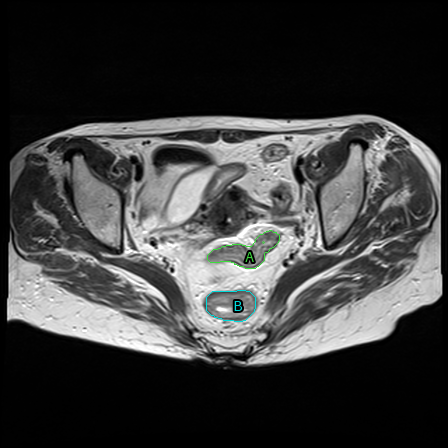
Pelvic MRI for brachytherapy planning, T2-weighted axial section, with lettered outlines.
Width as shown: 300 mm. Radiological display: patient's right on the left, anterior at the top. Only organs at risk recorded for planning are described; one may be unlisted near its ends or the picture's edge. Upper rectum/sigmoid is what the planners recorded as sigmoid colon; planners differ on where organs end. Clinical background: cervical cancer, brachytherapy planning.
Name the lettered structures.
A: upper rectum/sigmoid
B: rectum
The slice passes about 3.5 cm cranial to the center of the femoral heads. The rectum is 34 x 22 mm in width and depth here.